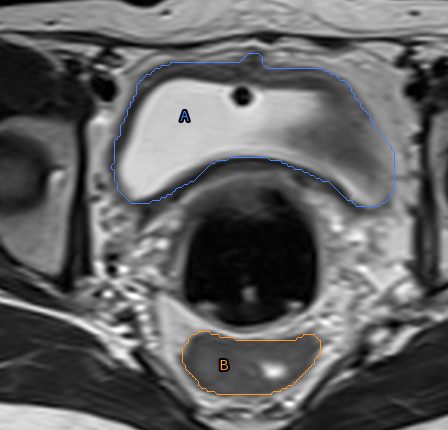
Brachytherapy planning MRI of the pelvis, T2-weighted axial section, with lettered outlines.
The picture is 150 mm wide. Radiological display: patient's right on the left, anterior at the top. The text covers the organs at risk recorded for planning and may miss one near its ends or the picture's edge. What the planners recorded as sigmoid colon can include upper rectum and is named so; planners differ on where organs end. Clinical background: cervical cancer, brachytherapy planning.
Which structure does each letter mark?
A: urinary bladder
B: rectum
The rectum measures 4.6 x 2.2 cm (width x depth). A gap of 46 mm separates the urinary bladder from the rectum on this image.